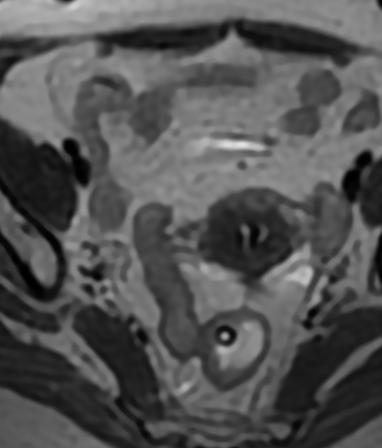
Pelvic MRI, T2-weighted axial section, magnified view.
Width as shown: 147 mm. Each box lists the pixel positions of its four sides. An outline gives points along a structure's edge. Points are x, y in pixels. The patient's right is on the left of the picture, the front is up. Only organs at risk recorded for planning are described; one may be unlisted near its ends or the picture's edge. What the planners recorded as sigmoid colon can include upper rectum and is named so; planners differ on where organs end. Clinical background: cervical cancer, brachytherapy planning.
This slice includes the upper rectum/sigmoid colon. The upper rectum/sigmoid colon lies across the midline.
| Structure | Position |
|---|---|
| upper rectum/sigmoid colon | outline (145, 204) (172, 210) (165, 229) (172, 257) (192, 292) (200, 322) (253, 308) (271, 324) (267, 357) (243, 383) (216, 385) (198, 353) (178, 357) (157, 335) (159, 306) (143, 282) (131, 241) (133, 216) |